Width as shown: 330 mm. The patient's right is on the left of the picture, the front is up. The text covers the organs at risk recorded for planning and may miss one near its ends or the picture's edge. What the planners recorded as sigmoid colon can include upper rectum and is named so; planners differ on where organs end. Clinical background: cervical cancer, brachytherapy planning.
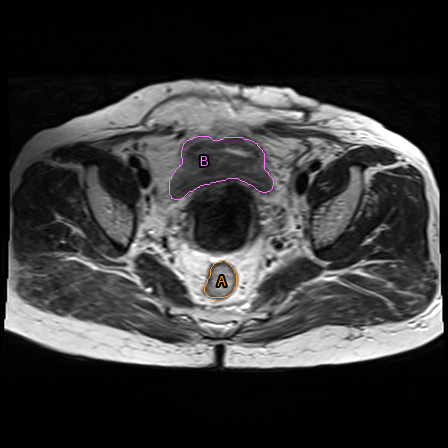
Pelvic MRI, T2-weighted axial section, with lettered outlines.
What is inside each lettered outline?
A: rectum
B: bladder
The slice passes about 3.5 cm cranial to the center of the femoral heads. The bladder is 77 x 47 mm in width and depth on this image. The rectum measures 24 x 28 mm (width x depth).